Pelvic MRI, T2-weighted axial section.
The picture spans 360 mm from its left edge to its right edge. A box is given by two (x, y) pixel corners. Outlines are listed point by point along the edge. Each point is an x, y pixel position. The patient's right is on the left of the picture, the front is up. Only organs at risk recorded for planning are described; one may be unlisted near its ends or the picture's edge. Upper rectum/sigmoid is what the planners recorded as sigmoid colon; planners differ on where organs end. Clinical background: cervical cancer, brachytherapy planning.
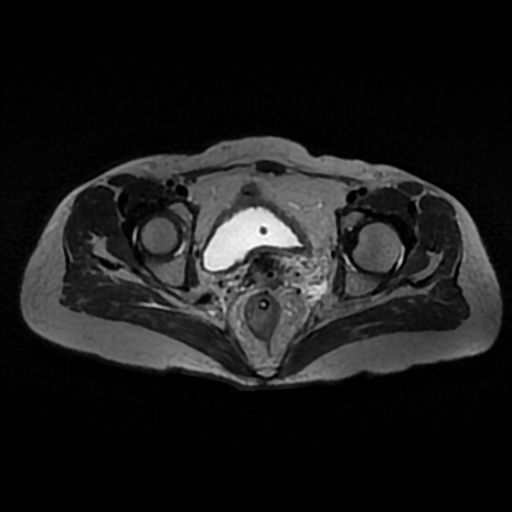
The slice passes about 1 cm cranial to the center of the femoral heads. The bladder measures 78 x 64 mm (width x depth). The bladder and the rectum lie 24 mm apart at their closest.
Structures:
- Bladder: box (201, 182)-(311, 272)
- Rectum: box (244, 290)-(281, 340)
- Right femoral head: box (141, 217)-(177, 253)
- Left femoral head: box (353, 222)-(403, 272)